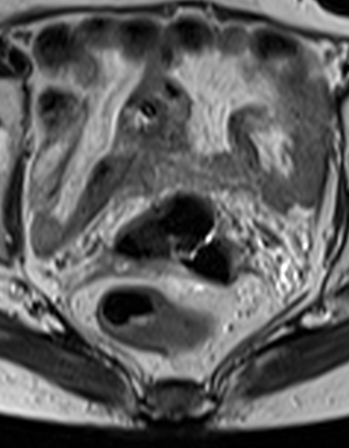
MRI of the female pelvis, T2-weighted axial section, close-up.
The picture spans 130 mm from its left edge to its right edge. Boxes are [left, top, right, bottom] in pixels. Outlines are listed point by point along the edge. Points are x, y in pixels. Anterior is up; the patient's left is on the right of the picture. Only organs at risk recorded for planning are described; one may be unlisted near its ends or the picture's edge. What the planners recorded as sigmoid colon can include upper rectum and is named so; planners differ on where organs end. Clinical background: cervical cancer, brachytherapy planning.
Organs at risk on this slice: the urinary bladder and the rectum. The urinary bladder is 1.9 x 1.6 cm in width and depth on this image. The rectum is 4.5 x 2.4 cm in width and depth here. The urinary bladder and the rectum lie 56 mm apart at their closest.
[{"name": "urinary bladder", "at": "outline 142,95 157,98 165,107 165,124 157,136 124,136 118,130 118,121"}, {"name": "rectum", "at": "outline 116,286 133,286 136,289 151,286 157,292 163,292 183,315 207,318 212,324 212,330 192,348 124,345 95,324 98,298"}]